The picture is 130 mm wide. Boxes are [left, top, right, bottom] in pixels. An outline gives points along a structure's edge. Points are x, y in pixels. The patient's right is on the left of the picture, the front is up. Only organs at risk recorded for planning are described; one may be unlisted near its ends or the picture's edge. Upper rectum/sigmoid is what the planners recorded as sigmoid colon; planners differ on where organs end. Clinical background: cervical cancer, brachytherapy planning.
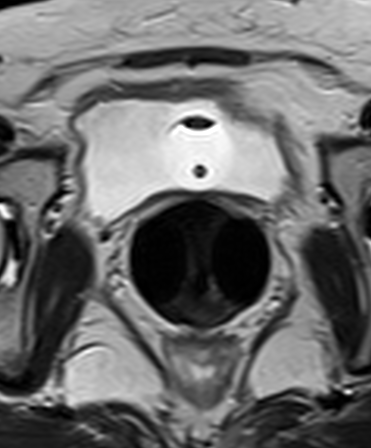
Brachytherapy planning MRI of the pelvis, axial T2-weighted image, close-up.
The rectum is 3.0 x 2.5 cm in width and depth here.
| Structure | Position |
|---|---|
| urinary bladder | outline 107,82 229,82 257,120 285,129 285,157 298,189 282,204 217,189 179,192 142,201 114,223 89,223 76,210 82,179 67,114 89,89 |
| rectum | outline 170,335 189,342 232,338 239,345 235,351 245,363 239,370 229,370 217,395 207,404 201,404 185,388 164,354 164,342 |